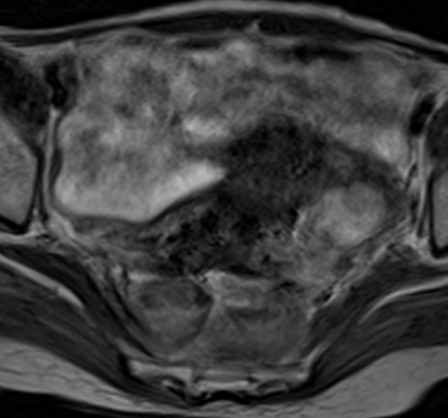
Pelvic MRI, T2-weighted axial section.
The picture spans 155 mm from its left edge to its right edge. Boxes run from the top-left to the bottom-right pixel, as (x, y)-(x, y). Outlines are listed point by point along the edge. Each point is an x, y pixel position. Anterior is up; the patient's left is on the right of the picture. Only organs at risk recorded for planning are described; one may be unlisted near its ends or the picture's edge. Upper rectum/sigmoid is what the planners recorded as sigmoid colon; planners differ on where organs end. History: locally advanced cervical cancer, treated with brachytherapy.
The upper rectum/sigmoid colon lies across the midline.
Upper rectum/sigmoid colon: box (118, 244)-(318, 375).